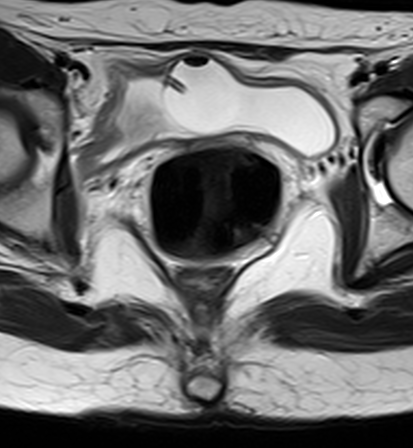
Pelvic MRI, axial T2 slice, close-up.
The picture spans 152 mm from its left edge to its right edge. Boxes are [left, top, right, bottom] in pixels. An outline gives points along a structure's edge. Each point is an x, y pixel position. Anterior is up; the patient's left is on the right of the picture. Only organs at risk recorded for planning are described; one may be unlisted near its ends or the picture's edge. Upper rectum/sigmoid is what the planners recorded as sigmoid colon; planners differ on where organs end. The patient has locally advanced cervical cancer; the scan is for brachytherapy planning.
This slice includes the urinary bladder and the rectum. The urinary bladder is 9.6 x 4.8 cm in width and depth on this image. The urinary bladder and the rectum lie 44 mm apart at their closest.
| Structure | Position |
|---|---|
| urinary bladder | box [76, 52, 336, 181] |
| rectum | box [175, 266, 232, 323] |